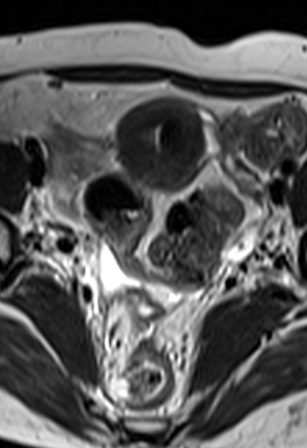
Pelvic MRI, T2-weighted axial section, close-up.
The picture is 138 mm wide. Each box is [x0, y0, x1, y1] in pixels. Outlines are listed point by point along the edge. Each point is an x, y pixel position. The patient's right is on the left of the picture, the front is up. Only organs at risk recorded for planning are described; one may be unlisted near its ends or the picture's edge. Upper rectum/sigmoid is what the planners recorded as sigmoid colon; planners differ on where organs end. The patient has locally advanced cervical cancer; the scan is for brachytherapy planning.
Organs at risk on this slice: the upper rectum/sigmoid colon.
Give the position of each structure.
The upper rectum/sigmoid colon occupies outline 126,287 137,287 154,298 154,345 170,365 170,395 159,412 145,418 126,418 112,407 104,370 101,326 112,298.